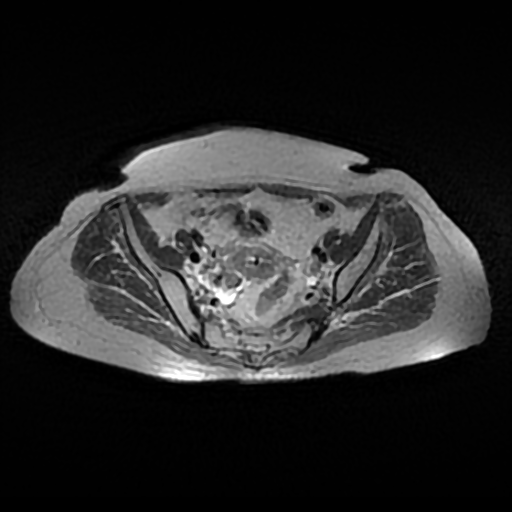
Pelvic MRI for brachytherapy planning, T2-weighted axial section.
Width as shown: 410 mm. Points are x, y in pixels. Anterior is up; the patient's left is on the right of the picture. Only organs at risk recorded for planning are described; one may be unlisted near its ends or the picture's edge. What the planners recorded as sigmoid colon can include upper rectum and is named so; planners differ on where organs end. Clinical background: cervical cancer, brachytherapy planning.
This image is taken about 5 cm cranial to the center of the femoral heads.
The upper rectum/sigmoid colon lies at (263, 304).